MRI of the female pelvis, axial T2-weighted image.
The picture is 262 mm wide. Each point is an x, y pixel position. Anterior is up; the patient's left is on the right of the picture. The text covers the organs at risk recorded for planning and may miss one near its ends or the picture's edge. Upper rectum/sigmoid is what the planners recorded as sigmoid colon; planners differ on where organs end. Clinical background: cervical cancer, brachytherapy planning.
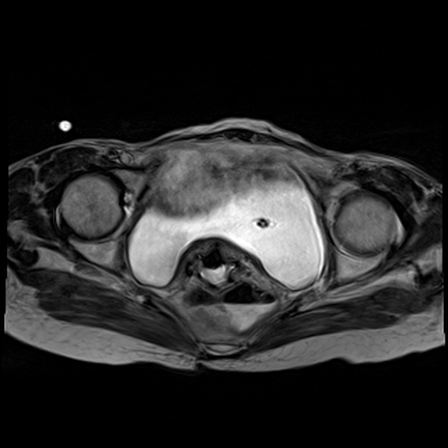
Level: about 1.5 cm above the center of the femoral heads. The urinary bladder measures 114 x 60 mm (width x depth). The rectum measures 52 x 27 mm (width x depth). The urinary bladder and the rectum lie 8 mm apart at their closest.
The urinary bladder lies at (277, 224).
The rectum is seen at (223, 308).
The right femoral head is seen at (91, 205).
The left femoral head lies at (367, 223).